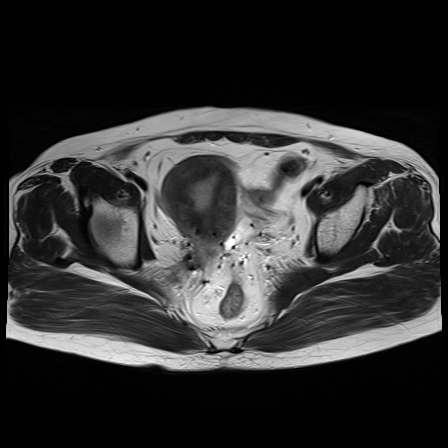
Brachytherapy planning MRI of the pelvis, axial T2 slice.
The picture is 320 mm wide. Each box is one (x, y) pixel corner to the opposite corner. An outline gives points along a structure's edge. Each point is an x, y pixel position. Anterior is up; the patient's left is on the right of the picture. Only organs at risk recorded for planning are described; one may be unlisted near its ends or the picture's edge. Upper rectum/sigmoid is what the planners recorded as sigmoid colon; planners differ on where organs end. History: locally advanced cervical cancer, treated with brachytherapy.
Level: about 2 cm cranial to the center of the femoral heads. The rectum is 17 x 26 mm in width and depth here.
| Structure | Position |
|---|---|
| rectum | outline 233,282 240,286 242,290 242,300 237,311 233,315 226,317 221,315 219,305 |